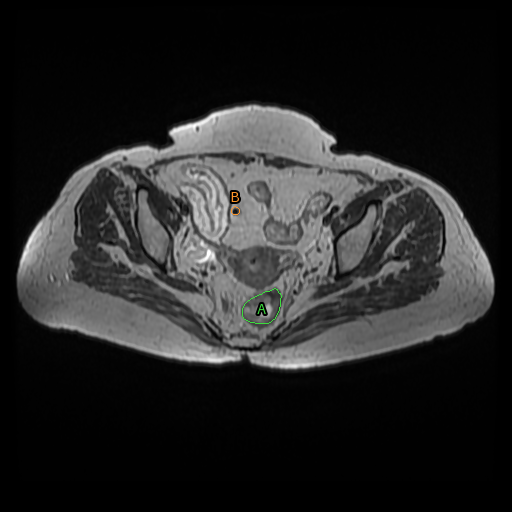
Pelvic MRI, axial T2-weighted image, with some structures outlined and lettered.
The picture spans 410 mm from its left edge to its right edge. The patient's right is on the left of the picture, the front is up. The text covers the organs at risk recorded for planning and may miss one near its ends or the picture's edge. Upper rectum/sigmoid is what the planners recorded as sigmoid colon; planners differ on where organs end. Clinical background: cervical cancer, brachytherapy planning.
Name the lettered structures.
A: rectum
B: urinary bladder
The slice passes about 3 cm cranial to the center of the femoral heads. The urinary bladder measures 7 x 7 mm (width x depth).